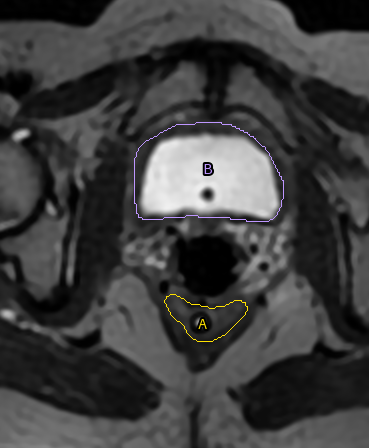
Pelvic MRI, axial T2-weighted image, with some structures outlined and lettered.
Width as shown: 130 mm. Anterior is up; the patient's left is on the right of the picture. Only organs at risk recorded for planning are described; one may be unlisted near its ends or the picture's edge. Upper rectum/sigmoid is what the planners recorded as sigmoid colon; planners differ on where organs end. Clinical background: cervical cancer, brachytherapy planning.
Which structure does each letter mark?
A: rectum
B: bladder
The rectum measures 30 x 17 mm (width x depth).